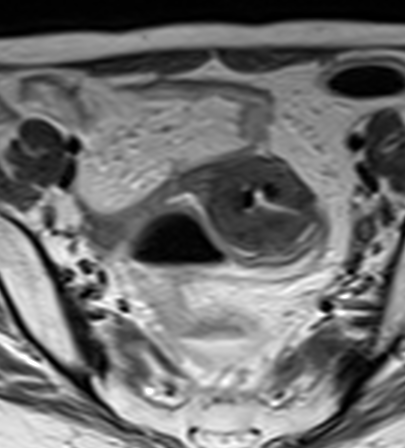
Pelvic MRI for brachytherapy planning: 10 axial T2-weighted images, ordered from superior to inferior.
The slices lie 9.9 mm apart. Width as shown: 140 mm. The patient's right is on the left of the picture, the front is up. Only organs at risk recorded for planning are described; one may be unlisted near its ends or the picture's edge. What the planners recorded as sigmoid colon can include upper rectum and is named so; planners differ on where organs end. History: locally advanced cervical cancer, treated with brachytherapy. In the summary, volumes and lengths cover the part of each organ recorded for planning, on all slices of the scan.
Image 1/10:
This slice includes the upper rectum/sigmoid. The upper rectum/sigmoid is seen across the midline.
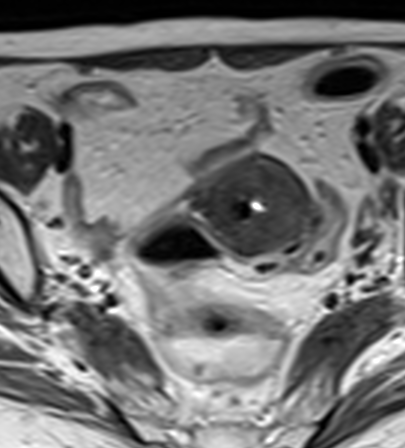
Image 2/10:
This slice includes the upper rectum/sigmoid. The upper rectum/sigmoid lies across the midline.
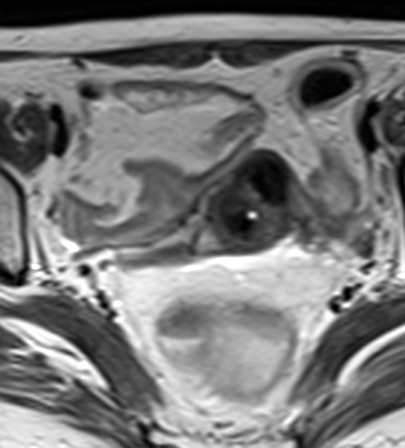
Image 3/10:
Organs at risk on this slice: the rectum.
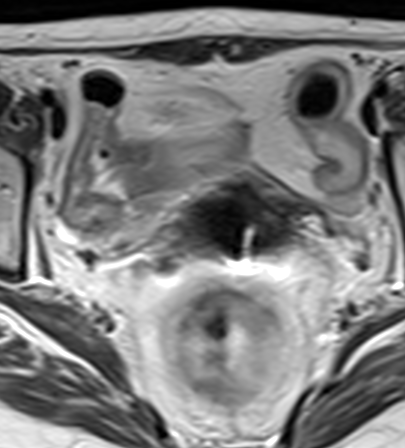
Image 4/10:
This slice includes the rectum.
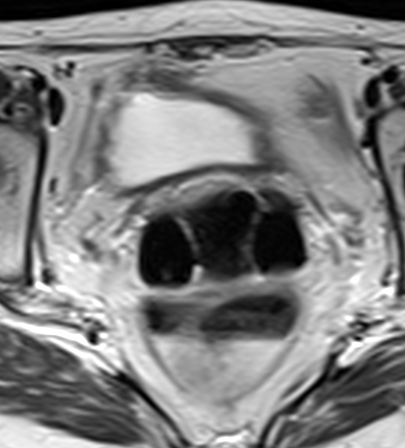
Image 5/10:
This slice includes the urinary bladder and the rectum. The urinary bladder is 62 x 43 mm in width and depth on this image. The rectum measures 57 x 41 mm (width x depth).
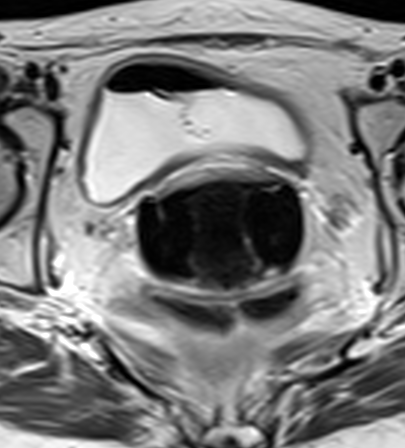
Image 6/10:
Organs at risk on this slice: the urinary bladder and the rectum. The rectum is 62 x 37 mm in width and depth here. A gap of 32 mm separates the urinary bladder from the rectum on this image.
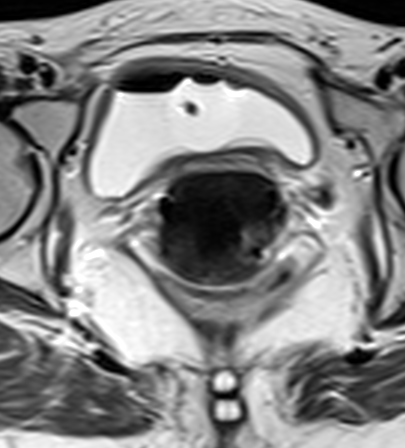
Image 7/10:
Organs at risk on this slice: the urinary bladder and the rectum. The urinary bladder is 79 x 49 mm in width and depth on this image. A gap of 30 mm separates the urinary bladder from the rectum on this image.
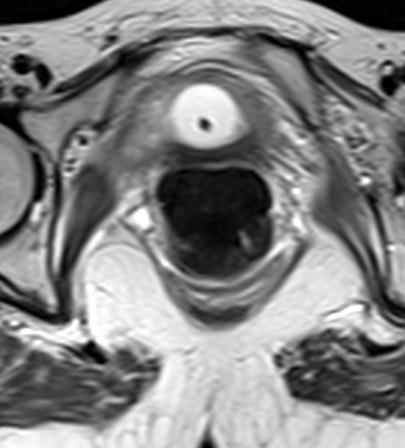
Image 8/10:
Organs at risk on this slice: the urinary bladder and the rectum. The urinary bladder is 56 x 33 mm in width and depth on this image. A gap of 33 mm separates the urinary bladder from the rectum on this image.
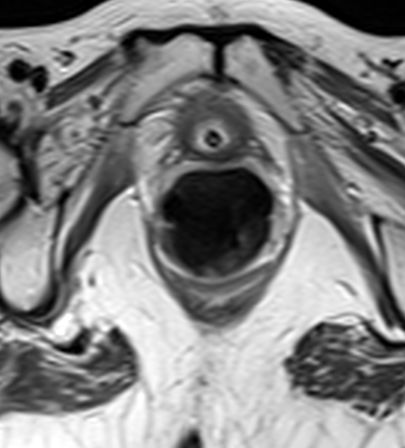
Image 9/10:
This slice includes the urinary bladder and the rectum.
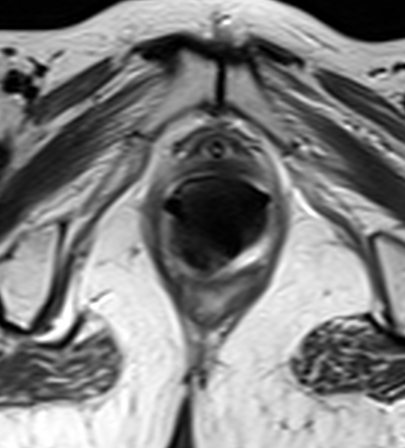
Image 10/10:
Organs at risk on this slice: the rectum. The rectum measures 29 x 19 mm (width x depth).
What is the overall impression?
The urinary bladder takes up about 87 mL and is 5.0 cm tall as recorded. The recorded part of the rectum is 7.6 cm tall, about 70 mL. Upper rectum/sigmoid, recorded part: about 48 mL over 2.6 cm in height. The rectum is deepest on image 4 (42 mm front to back).